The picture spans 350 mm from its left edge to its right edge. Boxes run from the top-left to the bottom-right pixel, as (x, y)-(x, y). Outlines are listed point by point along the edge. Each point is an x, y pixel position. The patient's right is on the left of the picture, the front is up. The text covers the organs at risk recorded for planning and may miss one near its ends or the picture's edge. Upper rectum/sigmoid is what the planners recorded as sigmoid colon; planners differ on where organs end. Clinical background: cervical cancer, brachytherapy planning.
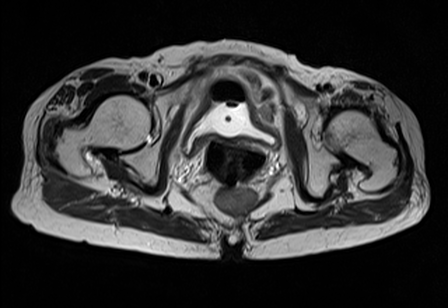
Pelvic MRI, axial T2-weighted image, full field of view.
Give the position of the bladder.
Outline (217, 79) (237, 81) (245, 87) (252, 119) (261, 128) (277, 136) (277, 146) (247, 135) (223, 136) (210, 132) (196, 139) (189, 154) (184, 153) (182, 136) (209, 86).
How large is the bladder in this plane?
The bladder is 77 x 60 mm in width and depth on this image.
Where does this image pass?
Level: about 1 cm caudal to the center of the femoral heads.
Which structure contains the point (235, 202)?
Rectum.
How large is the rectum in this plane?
The rectum measures 32 x 22 mm (width x depth).